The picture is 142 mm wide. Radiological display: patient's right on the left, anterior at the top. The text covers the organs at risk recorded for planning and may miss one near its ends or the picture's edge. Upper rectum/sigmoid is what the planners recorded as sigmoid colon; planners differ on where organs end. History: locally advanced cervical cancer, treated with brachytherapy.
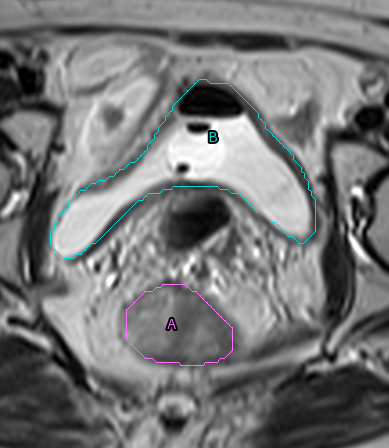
Pelvic MRI, axial T2 slice, with lettered outlines.
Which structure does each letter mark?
A: rectum
B: bladder
The rectum measures 39 x 30 mm (width x depth).